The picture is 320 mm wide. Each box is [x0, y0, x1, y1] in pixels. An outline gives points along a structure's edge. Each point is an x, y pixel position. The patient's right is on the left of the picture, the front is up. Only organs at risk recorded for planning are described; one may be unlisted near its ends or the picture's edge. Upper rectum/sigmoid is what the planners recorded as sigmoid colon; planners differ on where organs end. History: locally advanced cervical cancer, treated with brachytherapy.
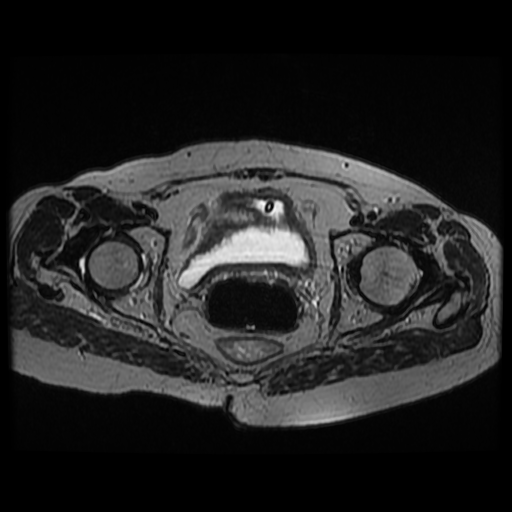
Pelvic MRI for brachytherapy planning, axial T2-weighted image, full field of view.
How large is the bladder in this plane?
The bladder is 88 x 64 mm in width and depth on this image.
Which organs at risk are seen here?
This slice includes the bladder, the rectum and both femoral heads.
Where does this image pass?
This image is taken near the widest part of the femoral heads.
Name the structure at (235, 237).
Bladder.
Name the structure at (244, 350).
Rectum.
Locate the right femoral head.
Box [91, 242, 139, 287].